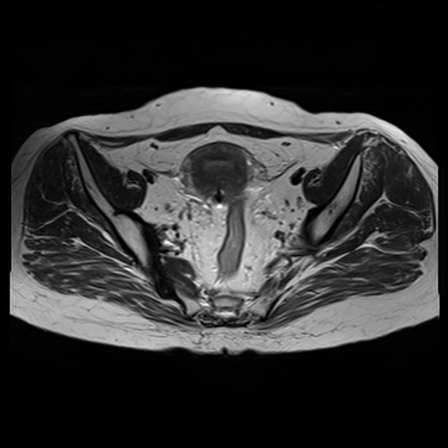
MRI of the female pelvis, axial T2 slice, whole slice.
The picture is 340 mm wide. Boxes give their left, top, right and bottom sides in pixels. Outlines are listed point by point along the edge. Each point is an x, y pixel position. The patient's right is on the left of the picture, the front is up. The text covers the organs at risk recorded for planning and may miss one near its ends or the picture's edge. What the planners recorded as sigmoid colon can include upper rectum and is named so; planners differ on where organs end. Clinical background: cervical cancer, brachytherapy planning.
The slice passes about 4.5 cm cranial to the center of the femoral heads. Organs at risk on this slice: the upper rectum/sigmoid.
[{"name": "upper rectum/sigmoid", "at": "box left=218, top=197, right=245, bottom=272"}]